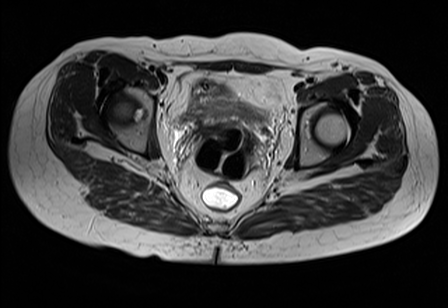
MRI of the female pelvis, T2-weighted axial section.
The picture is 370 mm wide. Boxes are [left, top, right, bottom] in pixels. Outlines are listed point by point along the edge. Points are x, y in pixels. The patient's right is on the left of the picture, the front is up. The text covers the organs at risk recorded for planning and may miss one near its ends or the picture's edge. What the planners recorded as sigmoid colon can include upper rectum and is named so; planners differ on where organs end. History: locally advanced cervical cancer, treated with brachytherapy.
Level: about 2 cm above the center of the femoral heads. The urinary bladder measures 76 x 38 mm (width x depth). The rectum is 32 x 25 mm in width and depth here.
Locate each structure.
The urinary bladder lies at box [176, 78, 268, 124].
Rectum: box [202, 182, 240, 212].
The right femoral head lies at box [115, 102, 132, 122].
Left femoral head: box [315, 112, 346, 143].